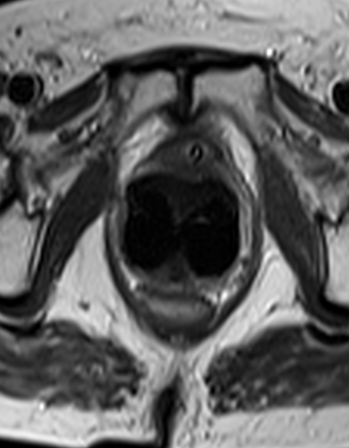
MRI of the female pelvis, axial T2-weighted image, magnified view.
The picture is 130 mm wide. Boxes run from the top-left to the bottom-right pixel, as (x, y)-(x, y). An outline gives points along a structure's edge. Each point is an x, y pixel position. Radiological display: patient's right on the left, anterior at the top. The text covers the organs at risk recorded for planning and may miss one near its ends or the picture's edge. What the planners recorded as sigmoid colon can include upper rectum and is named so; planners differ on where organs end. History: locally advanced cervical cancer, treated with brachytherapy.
This slice includes the rectum. The rectum measures 29 x 17 mm (width x depth).
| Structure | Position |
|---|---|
| rectum | box (137, 286)-(213, 331) |